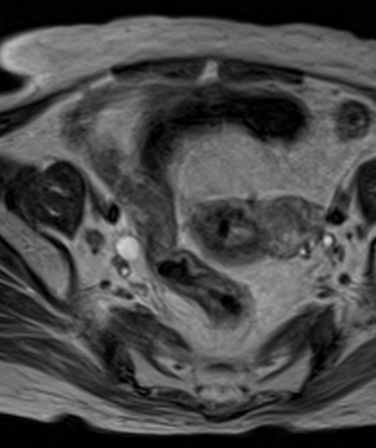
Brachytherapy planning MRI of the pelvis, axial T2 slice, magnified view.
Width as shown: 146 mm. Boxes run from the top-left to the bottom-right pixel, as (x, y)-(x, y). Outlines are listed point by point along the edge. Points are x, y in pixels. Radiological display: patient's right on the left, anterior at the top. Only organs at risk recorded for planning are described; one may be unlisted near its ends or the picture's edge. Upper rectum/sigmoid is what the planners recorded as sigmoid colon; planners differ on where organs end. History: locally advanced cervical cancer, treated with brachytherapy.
This slice includes the upper rectum/sigmoid. The upper rectum/sigmoid is seen across the midline.
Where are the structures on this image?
Upper rectum/sigmoid: outline (218, 87) (267, 87) (286, 91) (305, 106) (300, 131) (290, 142) (205, 134) (165, 167) (180, 246) (250, 290) (250, 313) (237, 326) (210, 324) (199, 303) (174, 294) (153, 273) (146, 233) (134, 205) (85, 151) (89, 140) (104, 140) (144, 182) (148, 108) (180, 91).